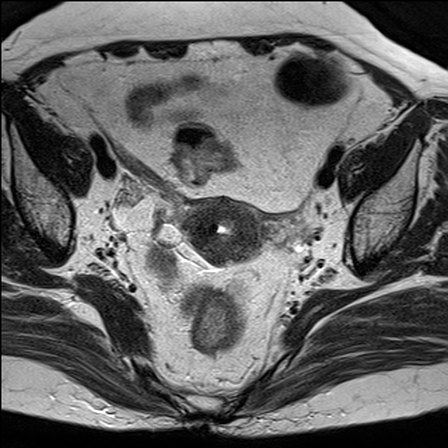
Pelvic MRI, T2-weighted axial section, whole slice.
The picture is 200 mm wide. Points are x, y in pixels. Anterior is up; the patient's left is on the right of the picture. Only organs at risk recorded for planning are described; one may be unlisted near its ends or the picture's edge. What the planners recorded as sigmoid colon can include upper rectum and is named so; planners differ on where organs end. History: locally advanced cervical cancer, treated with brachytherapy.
This image is taken about 3.5 cm cranial to the center of the femoral heads. Organs at risk on this slice: the upper rectum/sigmoid.
Upper rectum/sigmoid: (212, 319).